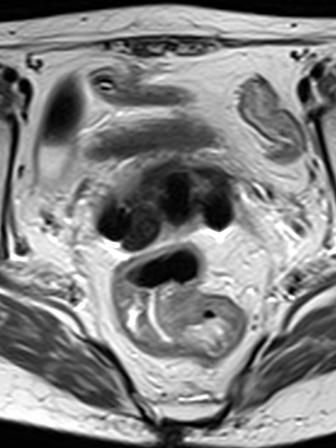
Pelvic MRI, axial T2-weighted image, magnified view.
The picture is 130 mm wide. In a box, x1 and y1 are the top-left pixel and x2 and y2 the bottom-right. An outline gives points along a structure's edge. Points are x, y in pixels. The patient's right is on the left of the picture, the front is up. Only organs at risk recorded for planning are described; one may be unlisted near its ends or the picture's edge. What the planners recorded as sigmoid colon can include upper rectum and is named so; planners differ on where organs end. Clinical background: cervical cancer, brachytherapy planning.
The rectum is 52 x 46 mm in width and depth here. The urinary bladder appears as two separate parts on this slice.
The urinary bladder (part 1) is seen at box x1=85 y1=61 x2=191 y2=106.
Urinary bladder (part 2): box x1=87 y1=114 x2=215 y2=162.
The rectum lies at box x1=112 y1=243 x2=244 y2=361.